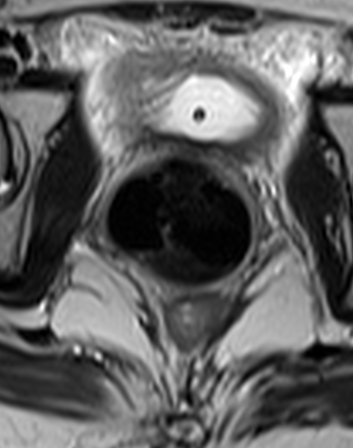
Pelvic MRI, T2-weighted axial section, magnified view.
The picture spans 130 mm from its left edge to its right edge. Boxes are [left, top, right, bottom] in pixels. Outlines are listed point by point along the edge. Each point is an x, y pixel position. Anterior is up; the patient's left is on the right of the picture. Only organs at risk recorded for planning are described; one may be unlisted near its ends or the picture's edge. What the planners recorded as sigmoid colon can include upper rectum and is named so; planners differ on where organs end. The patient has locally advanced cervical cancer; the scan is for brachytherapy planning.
Organs at risk on this image: the urinary bladder and the rectum.
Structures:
- Urinary bladder: box [116, 54, 281, 142]
- Rectum: box [163, 292, 223, 349]